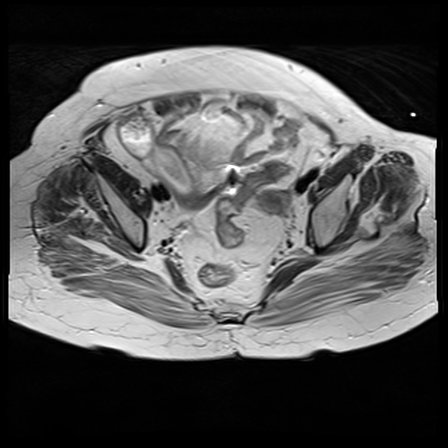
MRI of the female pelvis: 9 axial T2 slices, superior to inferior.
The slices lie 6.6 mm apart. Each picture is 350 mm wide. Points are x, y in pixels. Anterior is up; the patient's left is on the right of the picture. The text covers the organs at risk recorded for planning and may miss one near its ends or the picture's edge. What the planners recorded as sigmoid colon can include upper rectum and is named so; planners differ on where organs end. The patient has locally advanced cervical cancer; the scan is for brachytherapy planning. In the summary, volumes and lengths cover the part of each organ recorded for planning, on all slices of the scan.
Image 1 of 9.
Level: about 3 cm above the center of the femoral heads. Points: bladder (203, 178), upper rectum/sigmoid colon (part 1) (210, 275), upper rectum/sigmoid colon (part 2) (227, 209). This slice cuts the upper rectum/sigmoid colon in two places.
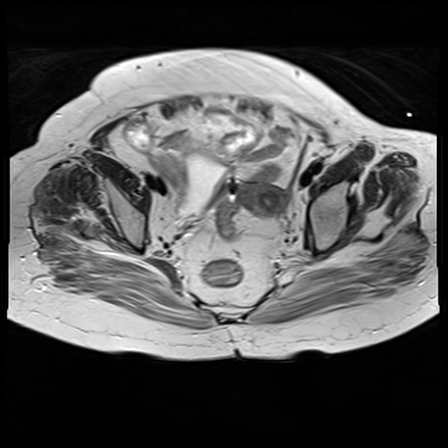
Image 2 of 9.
The slice passes about 2.5 cm above the center of the femoral heads. Points: bladder (202, 172), rectum (219, 273), upper rectum/sigmoid colon (228, 205). The rectum measures 33 x 22 mm (width x depth). The upper rectum/sigmoid colon comes within 9 mm of the bladder.
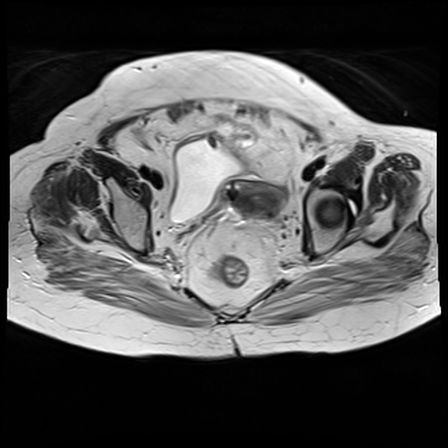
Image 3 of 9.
Level: about 1.5 cm above the center of the femoral heads. Points: bladder (198, 170), rectum (234, 273), left femoral head (331, 213).
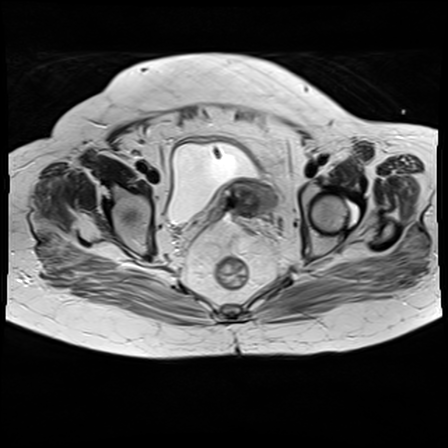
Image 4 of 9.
The slice passes about 1 cm cranial to the center of the femoral heads. Points: bladder (199, 164), rectum (233, 273), left femoral head (329, 213). The bladder measures 74 x 71 mm (width x depth).
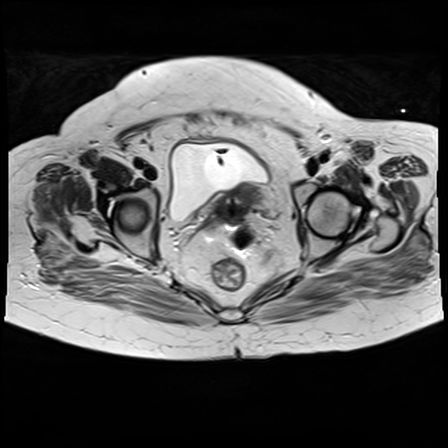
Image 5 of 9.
This image is taken near the center of the femoral heads. Points: bladder (199, 170), rectum (227, 275), right femoral head (132, 214), left femoral head (328, 213). The bladder is 82 x 63 mm in width and depth on this image.
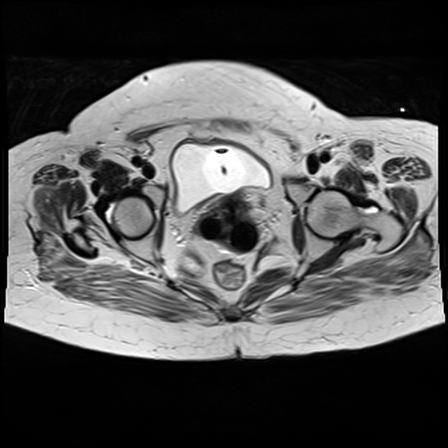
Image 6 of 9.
Level: near the widest part of the femoral heads. Points: bladder (199, 168), rectum (228, 275), right femoral head (132, 217). The rectum measures 26 x 22 mm (width x depth).
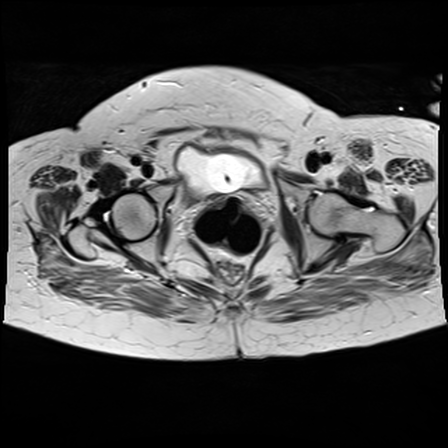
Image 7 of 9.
This image is taken about 1 cm below the center of the femoral heads. Points: bladder (206, 172), rectum (230, 272), right femoral head (132, 216).
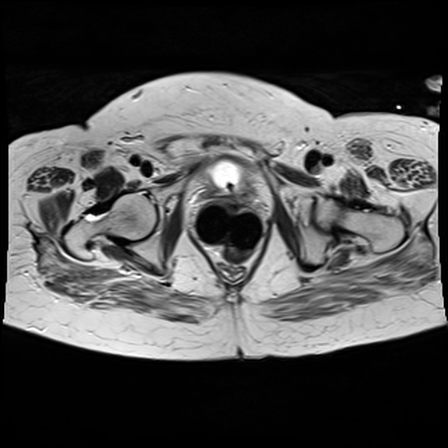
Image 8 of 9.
Level: about 1.5 cm below the center of the femoral heads. Points: bladder (224, 178), rectum (231, 277). The bladder is 42 x 33 mm in width and depth on this image.
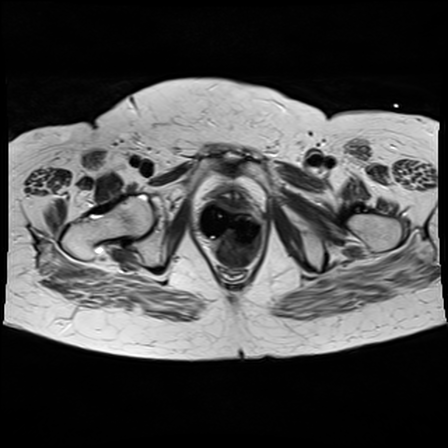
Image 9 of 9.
The slice passes about 2.5 cm caudal to the center of the femoral heads. Points: rectum (234, 276).
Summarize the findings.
The bladder takes up about 113 mL and is 5.3 cm tall as recorded. Rectum, recorded part: about 22 mL over 5.6 cm. Upper rectum/sigmoid colon, recorded part: about 17 mL over 1.3 cm in height. The rectum is deepest on image 4 (25 mm front to back). The femoral heads are widest near image 5.